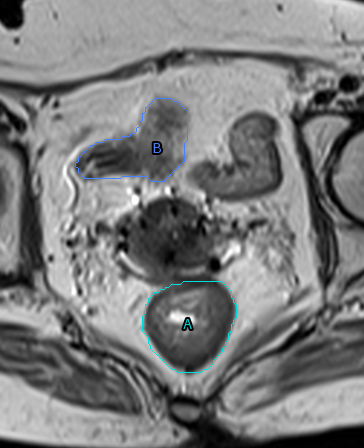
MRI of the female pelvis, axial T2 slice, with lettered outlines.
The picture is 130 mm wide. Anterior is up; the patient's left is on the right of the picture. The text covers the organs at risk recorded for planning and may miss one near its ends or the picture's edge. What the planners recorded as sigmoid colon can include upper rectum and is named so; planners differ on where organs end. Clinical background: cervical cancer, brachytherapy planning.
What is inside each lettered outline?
A: rectum
B: urinary bladder
The urinary bladder measures 4.0 x 3.0 cm (width x depth). The rectum is 3.4 x 3.3 cm in width and depth here. A gap of 37 mm separates the urinary bladder from the rectum on this image.